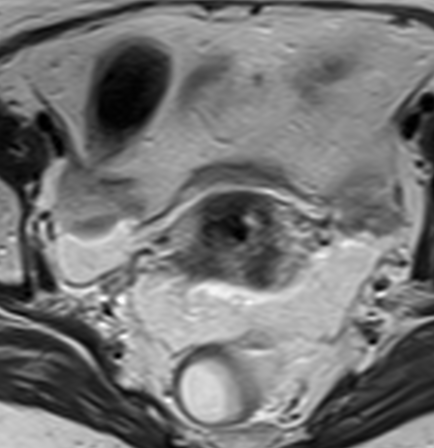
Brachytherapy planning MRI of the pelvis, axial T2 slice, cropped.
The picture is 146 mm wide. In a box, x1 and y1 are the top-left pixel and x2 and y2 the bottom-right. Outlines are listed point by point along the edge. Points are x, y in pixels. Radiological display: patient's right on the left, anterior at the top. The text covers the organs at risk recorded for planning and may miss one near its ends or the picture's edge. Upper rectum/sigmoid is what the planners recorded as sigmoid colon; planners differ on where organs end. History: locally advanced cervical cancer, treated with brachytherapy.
Organs at risk on this image: the bladder and the rectum. The rectum measures 3.5 x 3.1 cm (width x depth). The bladder appears as two separate parts on this slice.
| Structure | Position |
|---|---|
| bladder (part 1) | outline 213,164 253,164 321,188 327,198 222,182 179,201 158,225 142,222 198,167 |
| bladder (part 2) | box x1=249 y1=71 x2=266 y2=88 |
| rectum | box x1=175 y1=332 x2=279 y2=423 |